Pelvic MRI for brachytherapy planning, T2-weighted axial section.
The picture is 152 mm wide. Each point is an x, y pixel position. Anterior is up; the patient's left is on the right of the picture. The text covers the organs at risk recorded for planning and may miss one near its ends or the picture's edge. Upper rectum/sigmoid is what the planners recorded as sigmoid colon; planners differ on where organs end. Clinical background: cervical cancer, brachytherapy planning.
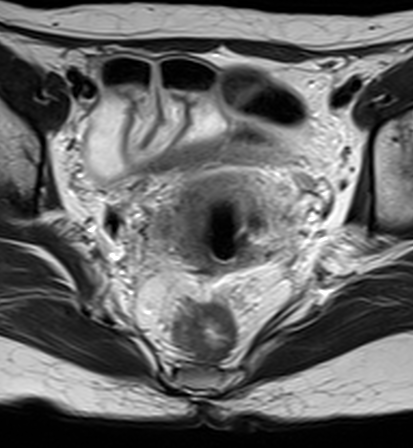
This slice includes the rectum. The rectum measures 27 x 23 mm (width x depth).
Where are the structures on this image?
Rectum: (208, 331).